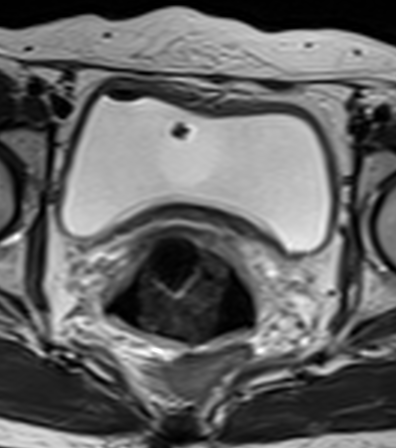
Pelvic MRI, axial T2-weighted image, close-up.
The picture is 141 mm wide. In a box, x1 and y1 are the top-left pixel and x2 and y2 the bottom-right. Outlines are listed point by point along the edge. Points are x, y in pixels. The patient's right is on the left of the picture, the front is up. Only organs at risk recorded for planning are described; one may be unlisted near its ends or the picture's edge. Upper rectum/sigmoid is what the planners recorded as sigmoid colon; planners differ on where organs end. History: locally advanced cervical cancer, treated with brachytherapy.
This slice includes the bladder and the rectum. The bladder is 99 x 65 mm in width and depth on this image. The rectum is 32 x 21 mm in width and depth here.
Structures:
- Bladder: box x1=60 y1=75 x2=336 y2=255
- Rectum: box x1=164 y1=340 x2=252 y2=398